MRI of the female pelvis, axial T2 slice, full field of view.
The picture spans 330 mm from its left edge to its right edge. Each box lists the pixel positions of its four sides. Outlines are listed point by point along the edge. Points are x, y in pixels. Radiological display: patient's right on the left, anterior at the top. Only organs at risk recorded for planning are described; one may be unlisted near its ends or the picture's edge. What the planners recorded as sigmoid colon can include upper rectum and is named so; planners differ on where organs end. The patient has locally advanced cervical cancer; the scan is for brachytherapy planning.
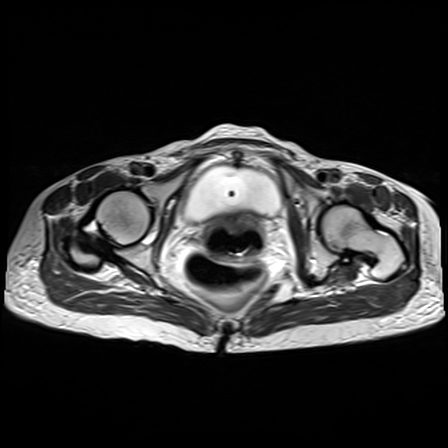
This image is taken about 1 cm caudal to the center of the femoral heads.
Bladder: box left=181, top=165, right=282, bottom=224.
The rectum is seen at box left=183, top=251, right=269, bottom=311.
The right femoral head occupies box left=95, top=190, right=152, bottom=243.